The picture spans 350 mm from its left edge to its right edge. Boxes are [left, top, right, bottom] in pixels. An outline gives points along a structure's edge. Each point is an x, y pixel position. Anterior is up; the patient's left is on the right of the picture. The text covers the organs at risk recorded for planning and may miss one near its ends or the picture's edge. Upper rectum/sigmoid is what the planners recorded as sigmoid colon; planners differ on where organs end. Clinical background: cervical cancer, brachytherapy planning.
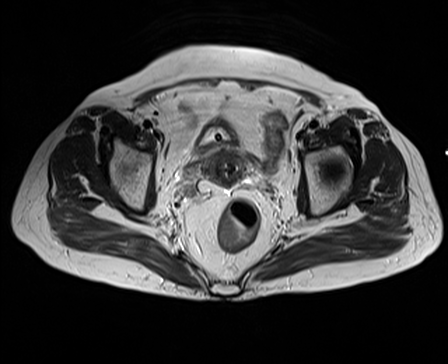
Pelvic MRI, axial T2-weighted image.
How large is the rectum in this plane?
The rectum is 34 x 44 mm in width and depth here.
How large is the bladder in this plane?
The bladder is 35 x 28 mm in width and depth on this image.
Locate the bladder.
Box [195, 116, 238, 152].
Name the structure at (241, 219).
Rectum.
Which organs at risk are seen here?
Organs at risk on this image: the bladder and the rectum.